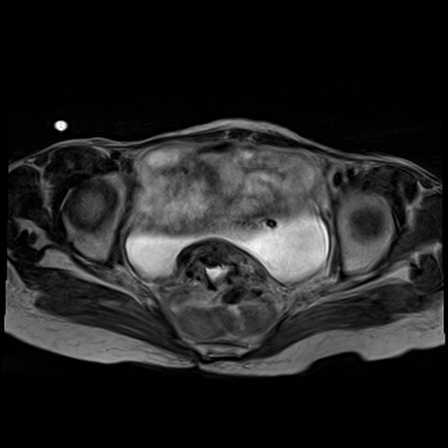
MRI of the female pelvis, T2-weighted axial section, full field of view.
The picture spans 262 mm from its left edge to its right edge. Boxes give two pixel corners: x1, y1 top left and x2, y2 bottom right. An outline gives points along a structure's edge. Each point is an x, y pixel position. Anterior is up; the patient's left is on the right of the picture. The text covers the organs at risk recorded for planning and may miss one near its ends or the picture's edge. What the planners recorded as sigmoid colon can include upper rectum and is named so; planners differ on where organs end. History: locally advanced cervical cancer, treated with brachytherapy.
Level: about 2.5 cm cranial to the center of the femoral heads. Organs at risk on this image: the bladder, the upper rectum/sigmoid and the right femoral head. The upper rectum/sigmoid is seen across the midline. The upper rectum/sigmoid lies 10 mm from the bladder.
[{"name": "bladder", "at": "box x1=125 y1=207 x2=331 y2=283"}, {"name": "upper rectum/sigmoid", "at": "box x1=169 y1=286 x2=275 y2=338"}, {"name": "right femoral head", "at": "box x1=76 y1=189 x2=107 y2=224"}]